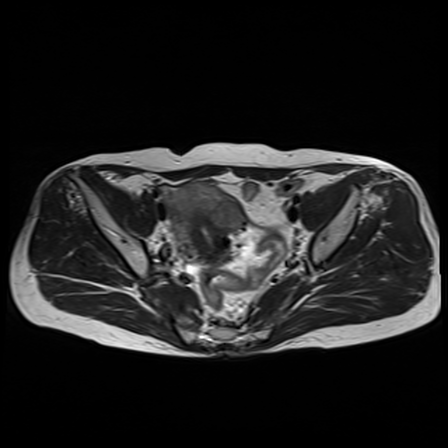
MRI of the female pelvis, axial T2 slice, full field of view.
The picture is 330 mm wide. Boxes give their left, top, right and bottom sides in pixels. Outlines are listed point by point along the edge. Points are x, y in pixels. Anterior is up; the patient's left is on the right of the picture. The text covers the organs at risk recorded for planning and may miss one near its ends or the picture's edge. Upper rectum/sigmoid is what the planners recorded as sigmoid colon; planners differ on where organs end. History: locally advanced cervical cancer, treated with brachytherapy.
The slice passes about 4.5 cm above the center of the femoral heads. The upper rectum/sigmoid colon lies across the midline.
The upper rectum/sigmoid colon occupies outline (270, 231) (276, 231) (282, 237) (286, 244) (286, 249) (279, 263) (262, 286) (258, 289) (227, 290) (223, 293) (220, 305) (213, 307) (205, 293) (203, 270) (212, 269) (231, 275) (242, 275) (248, 269) (263, 265) (272, 251) (266, 249) (259, 252) (258, 247) (263, 237).